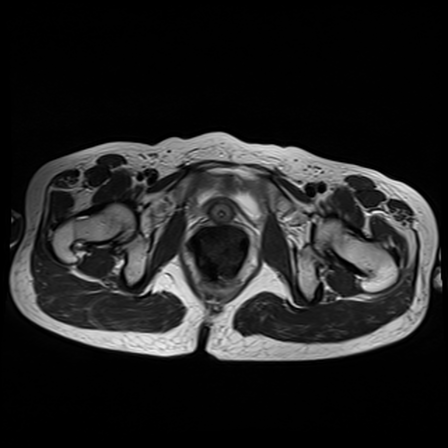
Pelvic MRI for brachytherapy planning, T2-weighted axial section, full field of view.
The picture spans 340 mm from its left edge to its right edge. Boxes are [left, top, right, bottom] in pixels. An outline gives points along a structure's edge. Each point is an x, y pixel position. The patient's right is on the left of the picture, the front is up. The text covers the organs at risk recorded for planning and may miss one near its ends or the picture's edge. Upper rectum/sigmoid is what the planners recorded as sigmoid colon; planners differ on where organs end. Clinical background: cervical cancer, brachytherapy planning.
The slice passes about 2 cm below the center of the femoral heads. The urinary bladder measures 49 x 27 mm (width x depth).
The urinary bladder lies at outline 217,185 235,185 247,188 254,195 259,205 259,216 256,219 251,219 241,210 241,207 237,203 221,195 214,195 205,203 198,206 196,205 198,196 203,191.
The rectum occupies box [200, 283, 236, 296].